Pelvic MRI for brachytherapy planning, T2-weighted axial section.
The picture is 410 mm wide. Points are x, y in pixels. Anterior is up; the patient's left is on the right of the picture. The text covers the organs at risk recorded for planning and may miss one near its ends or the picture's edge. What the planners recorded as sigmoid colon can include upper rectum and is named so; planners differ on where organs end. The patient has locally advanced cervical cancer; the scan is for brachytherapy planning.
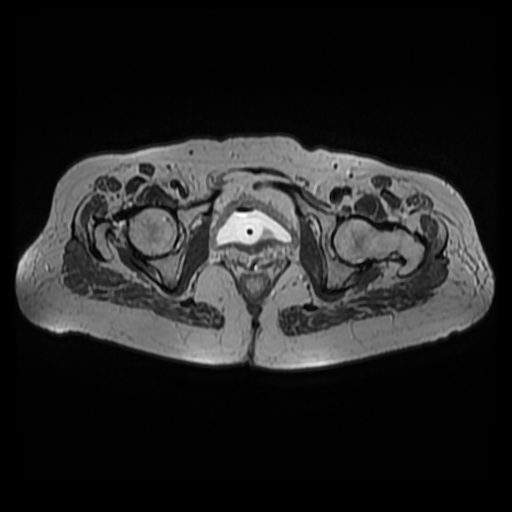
The slice passes about 1 cm below the center of the femoral heads. The bladder is 67 x 48 mm in width and depth on this image. The rectum measures 22 x 18 mm (width x depth).
The bladder lies at (250, 224).
The rectum is seen at (257, 286).